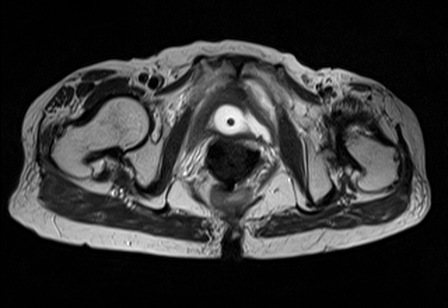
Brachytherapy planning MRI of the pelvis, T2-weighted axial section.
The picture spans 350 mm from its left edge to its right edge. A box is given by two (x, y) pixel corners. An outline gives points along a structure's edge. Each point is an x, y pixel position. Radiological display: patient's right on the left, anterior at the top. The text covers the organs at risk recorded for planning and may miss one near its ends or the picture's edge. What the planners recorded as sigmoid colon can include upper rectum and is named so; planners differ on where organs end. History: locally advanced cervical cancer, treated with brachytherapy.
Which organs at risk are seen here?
Organs at risk on this slice: the urinary bladder and the rectum.
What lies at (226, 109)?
Urinary bladder.
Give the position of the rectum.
Outline (213, 186) (224, 186) (228, 191) (238, 191) (244, 186) (249, 186) (251, 196) (240, 210) (224, 210) (213, 203).
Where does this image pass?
The slice passes about 1.5 cm caudal to the center of the femoral heads.
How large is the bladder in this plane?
The urinary bladder is 67 x 54 mm in width and depth on this image.